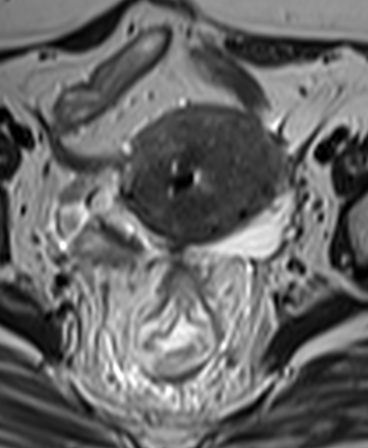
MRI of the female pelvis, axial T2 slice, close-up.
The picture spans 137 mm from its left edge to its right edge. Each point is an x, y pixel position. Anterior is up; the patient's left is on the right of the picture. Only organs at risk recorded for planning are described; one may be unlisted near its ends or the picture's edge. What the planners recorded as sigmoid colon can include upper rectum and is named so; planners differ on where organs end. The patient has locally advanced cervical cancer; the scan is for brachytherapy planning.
Organs at risk on this slice: the bladder and the upper rectum/sigmoid. The bladder measures 2.9 x 2.5 cm (width x depth). This slice cuts the upper rectum/sigmoid in two places.
The bladder is seen at (237, 82).
The upper rectum/sigmoid (part 1) lies at (100, 241).
The upper rectum/sigmoid (part 2) lies at (177, 339).